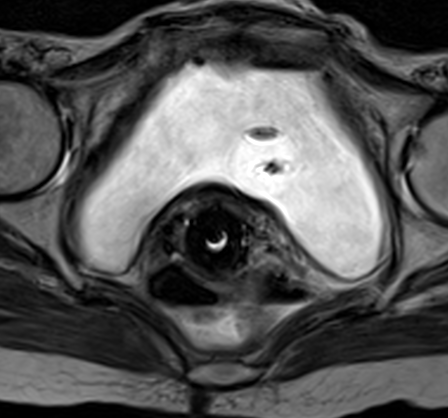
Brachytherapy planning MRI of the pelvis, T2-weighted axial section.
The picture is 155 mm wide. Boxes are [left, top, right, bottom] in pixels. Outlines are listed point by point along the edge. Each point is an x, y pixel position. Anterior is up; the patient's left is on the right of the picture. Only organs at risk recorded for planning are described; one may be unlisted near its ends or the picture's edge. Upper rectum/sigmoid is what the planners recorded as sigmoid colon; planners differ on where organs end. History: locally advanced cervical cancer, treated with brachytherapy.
The bladder measures 115 x 86 mm (width x depth). The rectum is 56 x 29 mm in width and depth here.
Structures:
- Bladder: box [62, 31, 394, 278]
- Rectum: box [147, 267, 309, 349]